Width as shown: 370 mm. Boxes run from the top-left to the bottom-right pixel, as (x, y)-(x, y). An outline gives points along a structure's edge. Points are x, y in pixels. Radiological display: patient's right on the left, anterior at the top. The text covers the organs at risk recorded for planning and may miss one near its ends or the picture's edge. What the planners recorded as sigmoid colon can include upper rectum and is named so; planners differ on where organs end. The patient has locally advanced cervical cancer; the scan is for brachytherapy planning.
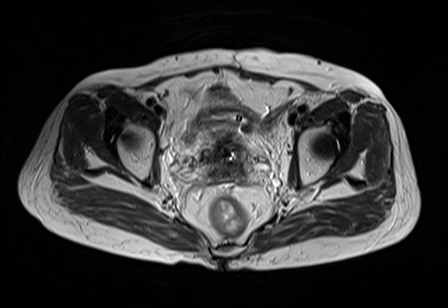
Pelvic MRI, axial T2-weighted image, whole slice.
The slice passes about 2 cm cranial to the center of the femoral heads.
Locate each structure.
The urinary bladder occupies outline (216, 80) (226, 83) (240, 101) (265, 119) (266, 128) (262, 132) (207, 129) (202, 130) (191, 142) (182, 137) (199, 108) (203, 91).
Rectum: outline (224, 195) (235, 198) (248, 210) (248, 223) (244, 230) (237, 235) (223, 234) (213, 226) (207, 216) (207, 207) (210, 202) (217, 196).